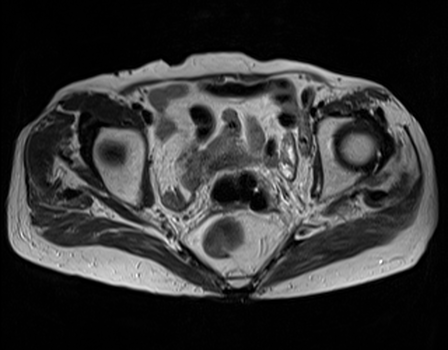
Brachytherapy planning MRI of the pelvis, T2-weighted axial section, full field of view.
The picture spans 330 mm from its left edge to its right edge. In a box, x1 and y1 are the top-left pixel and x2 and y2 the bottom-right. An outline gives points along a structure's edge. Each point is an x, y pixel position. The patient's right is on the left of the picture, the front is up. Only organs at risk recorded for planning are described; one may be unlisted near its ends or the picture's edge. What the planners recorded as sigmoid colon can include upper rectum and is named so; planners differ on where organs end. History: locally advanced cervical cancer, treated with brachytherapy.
Level: about 1.5 cm cranial to the center of the femoral heads. The urinary bladder is 14 x 21 mm in width and depth on this image. The rectum measures 31 x 30 mm (width x depth). A gap of 60 mm separates the urinary bladder from the rectum on this image.
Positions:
- Urinary bladder: outline 227,109 234,111 240,119 240,132 234,136 226,136 223,133 221,118
- Rectum: outline 224,217 237,217 242,223 244,241 231,255 213,256 205,251 205,237 210,227
- Left femoral head: outline 354,132 366,132 374,142 373,153 363,163 350,163 342,154 343,140